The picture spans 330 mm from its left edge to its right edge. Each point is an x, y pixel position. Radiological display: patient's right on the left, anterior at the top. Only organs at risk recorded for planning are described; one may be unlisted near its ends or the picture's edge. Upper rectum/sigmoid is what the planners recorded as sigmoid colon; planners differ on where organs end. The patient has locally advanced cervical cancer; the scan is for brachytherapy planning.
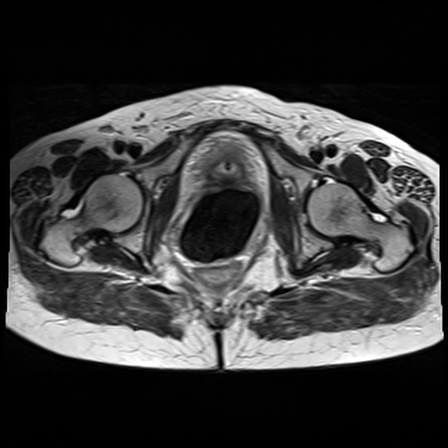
Brachytherapy planning MRI of the pelvis, axial T2 slice, whole slice.
The slice passes about 1 cm below the center of the femoral heads. Organs at risk on this image: the urinary bladder and the rectum. The urinary bladder is 4.4 x 3.4 cm in width and depth on this image. A gap of 56 mm separates the urinary bladder from the rectum on this image.
Urinary bladder: (231, 163).
The rectum is seen at (223, 275).